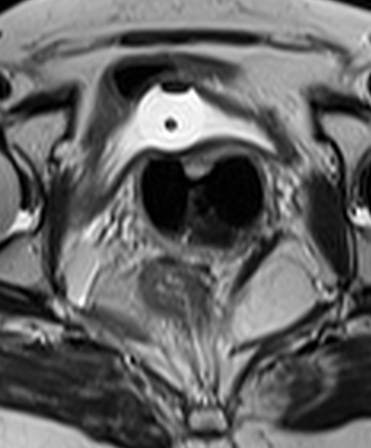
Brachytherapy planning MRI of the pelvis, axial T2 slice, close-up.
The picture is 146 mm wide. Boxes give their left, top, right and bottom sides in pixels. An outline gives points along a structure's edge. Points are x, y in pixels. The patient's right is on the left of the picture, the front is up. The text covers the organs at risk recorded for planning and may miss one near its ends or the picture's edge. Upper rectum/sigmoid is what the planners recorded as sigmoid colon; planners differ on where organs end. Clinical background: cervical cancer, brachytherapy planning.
The urinary bladder measures 90 x 69 mm (width x depth).
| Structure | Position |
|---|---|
| urinary bladder | outline (125, 52) (214, 52) (230, 58) (237, 71) (208, 90) (240, 109) (272, 109) (294, 151) (278, 157) (230, 138) (211, 138) (182, 151) (151, 147) (74, 224) (68, 217) (68, 198) (87, 103) (103, 68) |
| rectum | box left=137, top=255, right=215, bottom=333 |